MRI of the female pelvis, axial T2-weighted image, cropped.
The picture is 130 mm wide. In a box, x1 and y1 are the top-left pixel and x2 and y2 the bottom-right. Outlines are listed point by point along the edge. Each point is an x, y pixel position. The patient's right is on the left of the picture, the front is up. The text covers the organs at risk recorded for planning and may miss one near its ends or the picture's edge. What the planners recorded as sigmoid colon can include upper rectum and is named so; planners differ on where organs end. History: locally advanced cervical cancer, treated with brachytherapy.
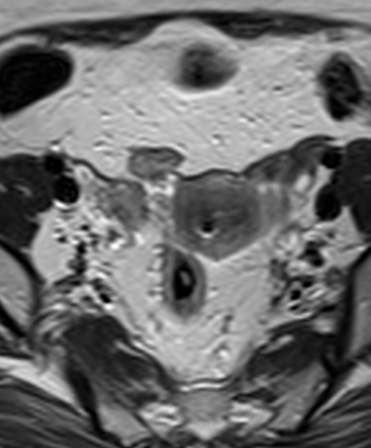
This slice includes the upper rectum/sigmoid colon.
[{"name": "upper rectum/sigmoid colon", "at": "box x1=162 y1=247 x2=208 y2=315"}]